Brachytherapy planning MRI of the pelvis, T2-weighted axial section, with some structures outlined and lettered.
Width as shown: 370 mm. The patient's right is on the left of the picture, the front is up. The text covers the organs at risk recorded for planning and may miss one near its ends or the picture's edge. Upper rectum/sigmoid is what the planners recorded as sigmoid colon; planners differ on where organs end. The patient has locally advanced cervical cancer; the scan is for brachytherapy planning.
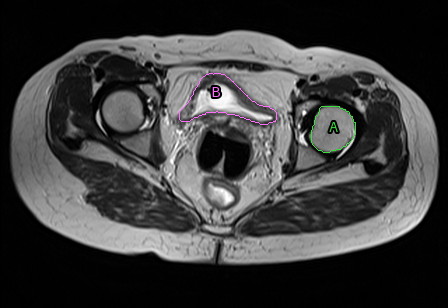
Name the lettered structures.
A: left femoral head
B: bladder
This image is taken about 1 cm above the center of the femoral heads. The bladder and the rectum lie 49 mm apart at their closest.